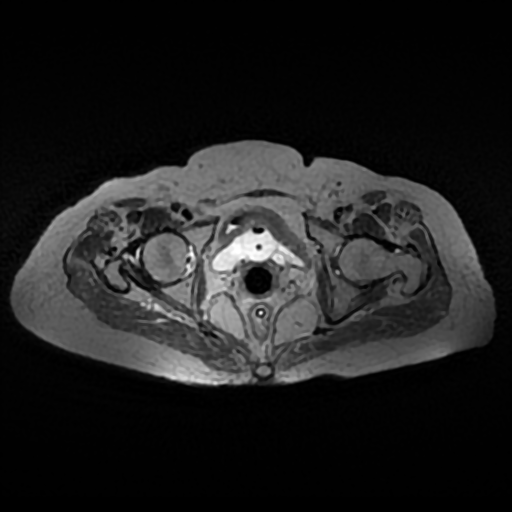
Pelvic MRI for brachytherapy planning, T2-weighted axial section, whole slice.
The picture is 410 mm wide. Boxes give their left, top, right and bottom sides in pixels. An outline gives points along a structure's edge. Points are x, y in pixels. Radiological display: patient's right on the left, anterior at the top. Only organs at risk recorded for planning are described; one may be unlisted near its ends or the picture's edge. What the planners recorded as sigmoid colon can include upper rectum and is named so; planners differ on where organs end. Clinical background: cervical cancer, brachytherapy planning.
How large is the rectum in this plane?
The rectum is 18 x 30 mm in width and depth here.
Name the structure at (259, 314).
Rectum.
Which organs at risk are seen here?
Organs at risk on this slice: the bladder, the rectum and the right femoral head.
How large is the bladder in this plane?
The bladder is 84 x 54 mm in width and depth on this image.
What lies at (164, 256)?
Right femoral head.
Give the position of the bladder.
Outline (244, 207) (269, 209) (278, 213) (304, 243) (312, 261) (311, 266) (300, 270) (293, 266) (280, 266) (270, 259) (265, 262) (242, 260) (228, 271) (212, 272) (208, 261) (210, 255) (218, 249) (220, 224) (235, 210).